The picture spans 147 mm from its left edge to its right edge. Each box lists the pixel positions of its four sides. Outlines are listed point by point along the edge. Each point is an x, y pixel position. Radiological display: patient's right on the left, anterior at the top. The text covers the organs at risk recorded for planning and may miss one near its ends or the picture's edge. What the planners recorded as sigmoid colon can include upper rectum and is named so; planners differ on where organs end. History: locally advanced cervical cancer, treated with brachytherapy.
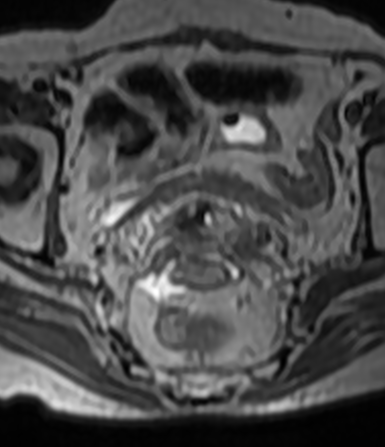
Brachytherapy planning MRI of the pelvis, axial T2-weighted image, magnified view.
This slice includes the bladder and the rectum. The bladder appears as two separate parts on this slice.
Bladder (part 1): outline (182, 170) (231, 170) (245, 174) (262, 182) (266, 188) (264, 196) (302, 219) (305, 227) (296, 233) (229, 196) (172, 198) (147, 207) (123, 225) (103, 221) (103, 211) (119, 196) (149, 180).
The bladder (part 2) occupies outline (227, 113) (258, 113) (266, 117) (278, 135) (276, 147) (213, 147) (211, 139) (221, 117).
The rectum is seen at outline (168, 305) (182, 307) (190, 319) (215, 317) (225, 321) (227, 331) (223, 339) (213, 347) (178, 347) (164, 341) (158, 331) (158, 319).